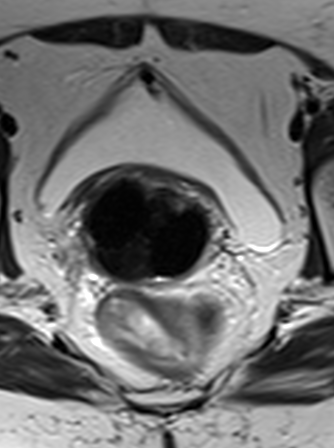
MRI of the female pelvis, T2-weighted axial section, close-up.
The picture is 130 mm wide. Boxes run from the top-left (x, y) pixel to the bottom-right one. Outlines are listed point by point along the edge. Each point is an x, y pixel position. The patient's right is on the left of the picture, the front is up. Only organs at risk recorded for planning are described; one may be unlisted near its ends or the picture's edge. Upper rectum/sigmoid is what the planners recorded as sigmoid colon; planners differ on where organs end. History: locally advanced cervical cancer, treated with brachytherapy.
Organs at risk on this image: the urinary bladder and the rectum. The rectum measures 50 x 38 mm (width x depth).
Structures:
- Urinary bladder: outline 139,63 155,63 184,99 240,147 282,215 276,248 248,248 200,181 153,167 105,167 80,181 54,215 40,217 35,212 40,175 66,127
- Rectum: outline 127,288 178,299 206,293 223,299 226,330 217,347 186,380 172,383 122,355 108,341 99,324 99,302 102,296